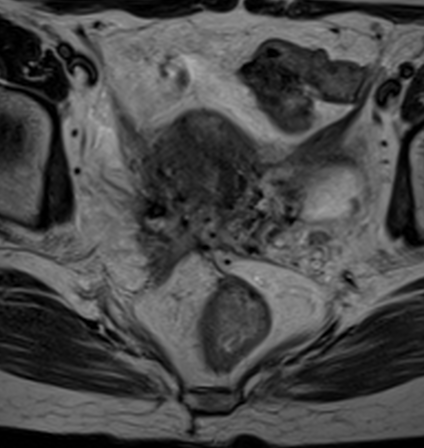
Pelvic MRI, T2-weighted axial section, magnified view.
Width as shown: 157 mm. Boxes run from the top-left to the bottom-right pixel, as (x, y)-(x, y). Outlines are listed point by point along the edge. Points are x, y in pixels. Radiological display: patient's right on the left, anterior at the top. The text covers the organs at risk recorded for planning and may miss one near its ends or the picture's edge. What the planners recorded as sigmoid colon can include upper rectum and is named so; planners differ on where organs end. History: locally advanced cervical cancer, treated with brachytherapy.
The bladder measures 26 x 26 mm (width x depth). The rectum measures 27 x 34 mm (width x depth).
Bladder: box (298, 155)-(368, 224).
The rectum is seen at box (201, 278)-(273, 370).